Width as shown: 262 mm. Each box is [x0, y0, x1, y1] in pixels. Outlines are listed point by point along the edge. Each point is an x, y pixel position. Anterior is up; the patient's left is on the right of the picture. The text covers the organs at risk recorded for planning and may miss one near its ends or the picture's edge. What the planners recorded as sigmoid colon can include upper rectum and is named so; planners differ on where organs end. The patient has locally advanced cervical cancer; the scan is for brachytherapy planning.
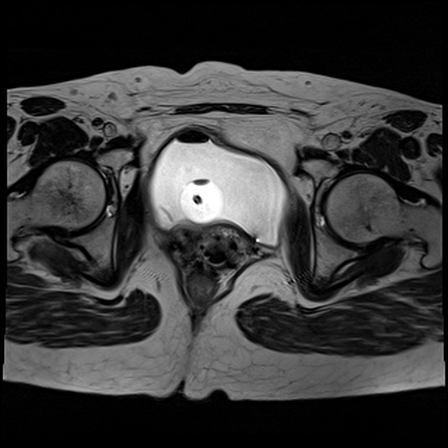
Pelvic MRI, axial T2-weighted image, whole slice.
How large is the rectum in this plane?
The rectum measures 20 x 24 mm (width x depth).
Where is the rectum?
Outline 198,263 203,265 207,270 216,270 220,276 220,280 214,287 212,296 205,303 195,301 189,296 186,289 189,272.
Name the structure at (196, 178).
Bladder.
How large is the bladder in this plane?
The bladder measures 84 x 74 mm (width x depth).
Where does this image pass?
This image is taken about 0.5 cm caudal to the center of the femoral heads.